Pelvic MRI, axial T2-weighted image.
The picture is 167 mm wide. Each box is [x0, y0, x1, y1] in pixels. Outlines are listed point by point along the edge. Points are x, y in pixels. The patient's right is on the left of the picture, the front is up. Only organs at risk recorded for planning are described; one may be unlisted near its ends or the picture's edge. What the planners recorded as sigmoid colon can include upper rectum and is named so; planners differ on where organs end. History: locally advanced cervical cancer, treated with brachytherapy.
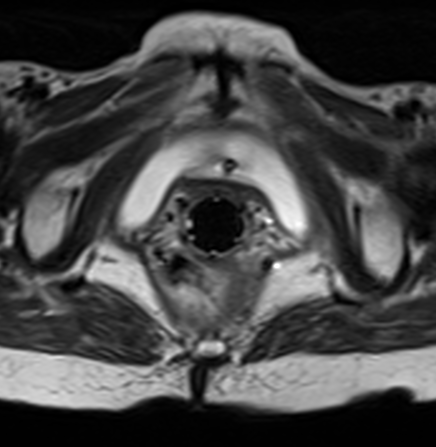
The urinary bladder measures 78 x 45 mm (width x depth).
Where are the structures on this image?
Urinary bladder: outline 200,122 243,122 281,145 303,180 311,210 303,233 288,233 248,185 218,177 180,185 134,233 114,228 112,213 137,152.
The rectum is seen at outline 157,248 195,258 261,256 268,263 268,276 258,301 240,321 230,326 195,326 180,316 160,286 157,268 150,258.